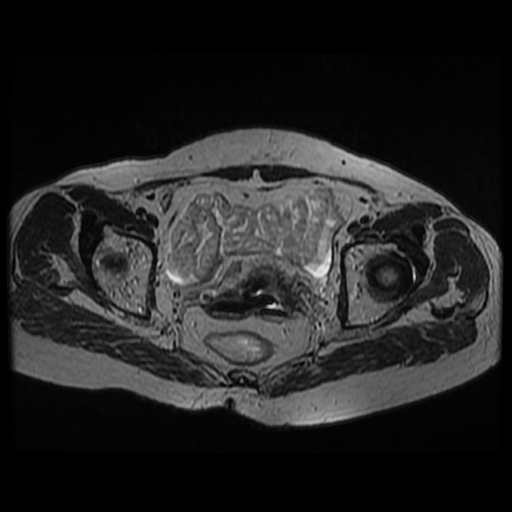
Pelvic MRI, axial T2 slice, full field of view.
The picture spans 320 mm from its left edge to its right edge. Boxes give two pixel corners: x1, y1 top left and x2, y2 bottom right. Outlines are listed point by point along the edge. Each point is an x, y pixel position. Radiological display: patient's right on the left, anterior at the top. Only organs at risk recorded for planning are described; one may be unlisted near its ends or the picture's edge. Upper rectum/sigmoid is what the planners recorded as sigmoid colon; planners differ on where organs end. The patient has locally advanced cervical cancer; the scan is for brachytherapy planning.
This image is taken about 1.5 cm cranial to the center of the femoral heads. Organs at risk on this image: the rectum and the left femoral head.
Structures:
- Rectum: box x1=205 y1=330 x2=273 y2=364
- Left femoral head: box x1=374 y1=265 x2=399 y2=289